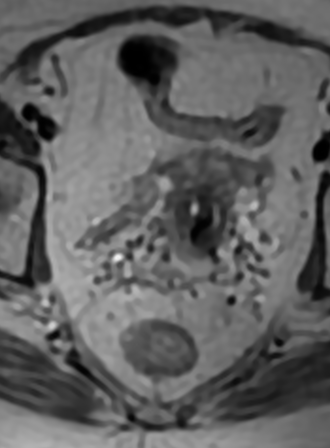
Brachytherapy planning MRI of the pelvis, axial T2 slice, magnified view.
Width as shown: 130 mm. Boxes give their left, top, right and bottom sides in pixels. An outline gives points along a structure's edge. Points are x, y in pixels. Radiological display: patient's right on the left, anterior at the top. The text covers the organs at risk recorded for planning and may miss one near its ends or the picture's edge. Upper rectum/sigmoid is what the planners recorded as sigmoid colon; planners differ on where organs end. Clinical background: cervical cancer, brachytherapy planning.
The urinary bladder is 7.9 x 3.9 cm in width and depth on this image.
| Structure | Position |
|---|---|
| urinary bladder | outline (208, 150) (225, 150) (234, 155) (253, 159) (267, 155) (270, 157) (272, 167) (261, 178) (193, 182) (176, 191) (163, 193) (104, 242) (89, 248) (74, 246) (72, 240) (82, 229) (117, 210) (131, 197) (133, 185) (138, 178) (182, 155) |
| rectum | box left=117, top=319, right=195, bottom=377 |